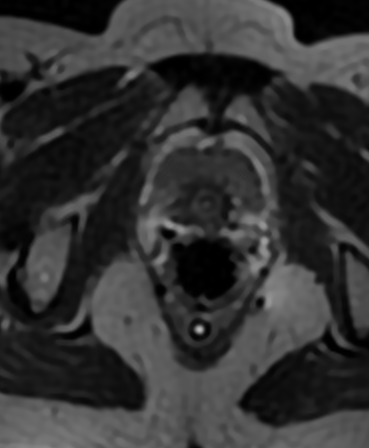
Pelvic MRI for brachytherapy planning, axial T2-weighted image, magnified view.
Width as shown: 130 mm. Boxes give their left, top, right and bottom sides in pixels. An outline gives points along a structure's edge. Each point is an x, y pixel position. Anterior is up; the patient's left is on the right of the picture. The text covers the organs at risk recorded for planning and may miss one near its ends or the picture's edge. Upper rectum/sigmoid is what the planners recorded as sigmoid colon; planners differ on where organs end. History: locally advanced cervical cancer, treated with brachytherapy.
Organs at risk on this image: the urinary bladder and the rectum. The rectum measures 2.4 x 1.6 cm (width x depth).
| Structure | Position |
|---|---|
| urinary bladder | outline (178, 146) (216, 146) (246, 156) (260, 180) (258, 204) (248, 206) (220, 186) (202, 186) (164, 204) (156, 202) (152, 178) (166, 154) |
| rectum | outline (180, 298) (186, 300) (188, 306) (196, 314) (212, 314) (230, 302) (238, 304) (240, 310) (236, 318) (224, 326) (212, 340) (202, 342) (178, 318) (174, 304) |